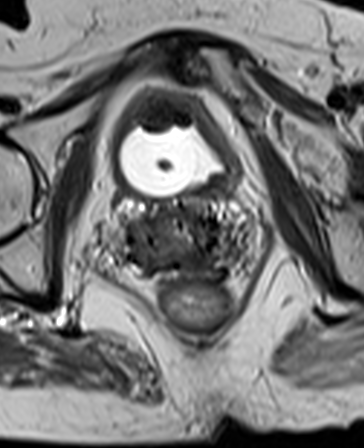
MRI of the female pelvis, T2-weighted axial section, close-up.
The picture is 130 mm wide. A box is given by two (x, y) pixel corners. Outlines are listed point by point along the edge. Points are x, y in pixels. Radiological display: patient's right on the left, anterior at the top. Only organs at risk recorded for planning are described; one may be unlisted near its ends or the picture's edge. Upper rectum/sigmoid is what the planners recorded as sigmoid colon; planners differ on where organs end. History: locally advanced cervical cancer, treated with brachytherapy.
This slice includes the urinary bladder and the rectum.
Positions:
- Urinary bladder: box (107, 90)-(236, 199)
- Rectum: box (162, 278)-(231, 332)